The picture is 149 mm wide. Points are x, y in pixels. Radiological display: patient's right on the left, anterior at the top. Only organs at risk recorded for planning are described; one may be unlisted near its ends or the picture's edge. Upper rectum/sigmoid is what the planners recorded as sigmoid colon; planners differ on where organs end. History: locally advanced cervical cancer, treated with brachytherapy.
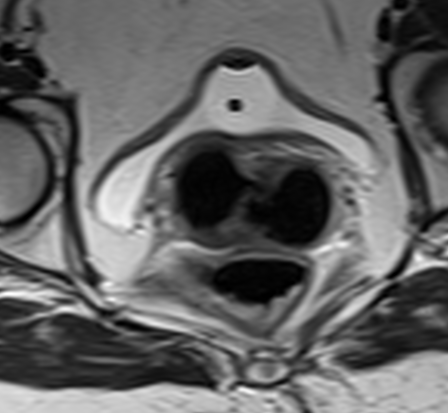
Pelvic MRI, axial T2 slice, close-up.
Organs at risk on this image: the bladder and the rectum.
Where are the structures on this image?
Bladder: (240, 91).
The rectum is seen at (262, 290).